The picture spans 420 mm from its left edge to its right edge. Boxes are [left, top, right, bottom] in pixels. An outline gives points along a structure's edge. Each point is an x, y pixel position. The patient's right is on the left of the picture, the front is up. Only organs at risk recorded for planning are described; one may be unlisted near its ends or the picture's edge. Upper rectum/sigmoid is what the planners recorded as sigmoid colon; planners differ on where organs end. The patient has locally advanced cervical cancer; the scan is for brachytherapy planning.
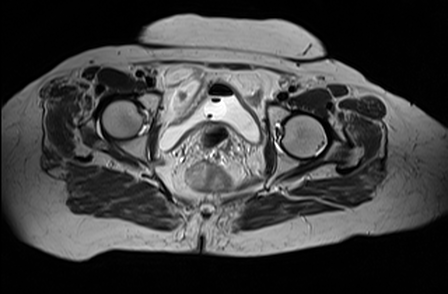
Pelvic MRI, T2-weighted axial section.
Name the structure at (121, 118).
Right femoral head.
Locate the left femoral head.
Outline 298,116 312,119 322,132 319,144 308,154 296,154 283,143 289,122.
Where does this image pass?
Level: about 1 cm cranial to the center of the femoral heads.
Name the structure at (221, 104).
Bladder.
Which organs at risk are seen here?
Organs at risk on this image: the bladder, the rectum and both femoral heads.
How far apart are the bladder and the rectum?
A gap of 26 mm separates the bladder from the rectum on this image.